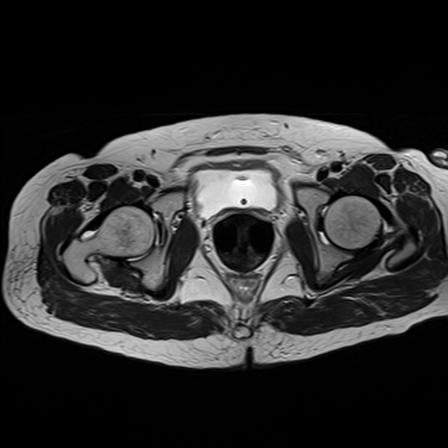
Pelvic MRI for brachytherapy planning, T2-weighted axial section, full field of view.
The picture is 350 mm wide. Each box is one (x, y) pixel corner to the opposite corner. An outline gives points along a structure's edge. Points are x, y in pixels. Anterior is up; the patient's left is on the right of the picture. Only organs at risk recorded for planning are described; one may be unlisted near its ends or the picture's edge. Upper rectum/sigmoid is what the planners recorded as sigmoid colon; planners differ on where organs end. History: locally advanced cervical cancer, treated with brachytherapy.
The slice passes about 0.5 cm caudal to the center of the femoral heads.
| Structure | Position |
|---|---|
| bladder | outline 226,160 262,160 273,167 279,172 279,205 270,210 258,207 223,209 207,219 200,217 193,209 188,178 198,165 |
| rectum | outline 230,275 261,276 261,279 254,294 248,300 244,300 228,282 227,277 |
| left femoral head | outline 349,195 364,198 375,207 378,214 378,230 374,238 354,248 335,244 325,228 325,217 331,205 |